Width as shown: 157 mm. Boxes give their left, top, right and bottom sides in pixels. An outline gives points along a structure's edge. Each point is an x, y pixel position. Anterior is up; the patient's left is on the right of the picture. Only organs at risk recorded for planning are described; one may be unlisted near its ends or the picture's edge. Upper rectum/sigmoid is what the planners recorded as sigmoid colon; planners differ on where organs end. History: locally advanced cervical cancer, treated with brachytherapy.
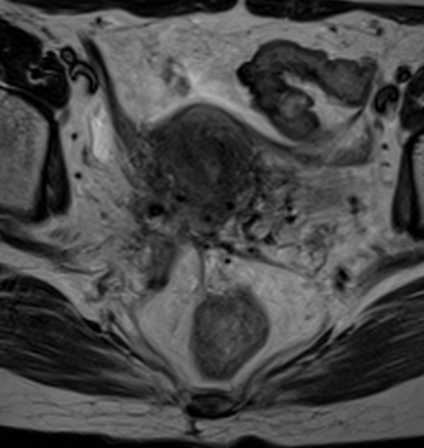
Pelvic MRI for brachytherapy planning, axial T2 slice.
The rectum measures 28 x 35 mm (width x depth).
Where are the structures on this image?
The rectum is seen at outline (230, 286) (255, 290) (266, 312) (263, 336) (230, 376) (206, 378) (193, 363) (195, 314) (206, 297).